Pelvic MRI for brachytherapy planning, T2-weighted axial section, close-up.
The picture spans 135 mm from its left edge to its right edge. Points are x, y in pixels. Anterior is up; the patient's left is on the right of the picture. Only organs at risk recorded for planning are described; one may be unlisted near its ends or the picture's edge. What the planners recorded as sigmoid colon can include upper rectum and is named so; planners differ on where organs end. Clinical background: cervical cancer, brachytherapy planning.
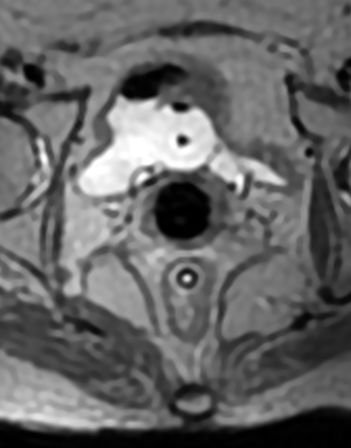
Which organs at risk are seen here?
Organs at risk on this slice: the urinary bladder and the rectum.
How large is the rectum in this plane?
The rectum measures 22 x 32 mm (width x depth).
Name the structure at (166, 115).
Urinary bladder.
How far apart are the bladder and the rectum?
A gap of 27 mm separates the urinary bladder from the rectum on this image.
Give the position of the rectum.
(184, 289).